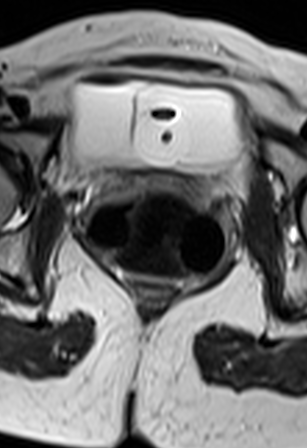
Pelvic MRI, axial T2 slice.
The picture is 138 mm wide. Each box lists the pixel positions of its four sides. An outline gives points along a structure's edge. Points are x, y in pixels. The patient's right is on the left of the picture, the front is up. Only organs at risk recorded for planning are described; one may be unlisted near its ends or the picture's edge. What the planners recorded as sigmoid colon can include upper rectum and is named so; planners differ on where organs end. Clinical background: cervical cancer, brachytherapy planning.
The rectum measures 19 x 14 mm (width x depth). A gap of 51 mm separates the urinary bladder from the rectum on this image.
The urinary bladder lies at outline (87, 73) (234, 90) (248, 112) (245, 137) (229, 165) (204, 173) (101, 162) (81, 168) (70, 154) (70, 93).
Rectum: outline (143, 284) (165, 284) (170, 287) (173, 293) (170, 304) (156, 312) (143, 309) (134, 298) (137, 287).